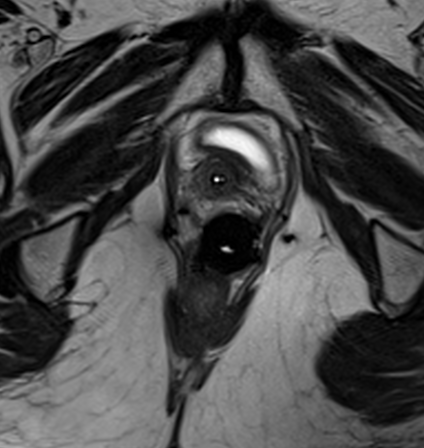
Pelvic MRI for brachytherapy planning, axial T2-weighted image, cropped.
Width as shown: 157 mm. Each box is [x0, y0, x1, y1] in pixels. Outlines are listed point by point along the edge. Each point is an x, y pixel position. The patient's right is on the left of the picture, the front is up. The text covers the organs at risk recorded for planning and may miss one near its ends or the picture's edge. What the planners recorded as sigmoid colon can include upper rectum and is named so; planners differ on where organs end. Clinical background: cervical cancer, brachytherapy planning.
Organs at risk on this image: the bladder. The bladder is 2.9 x 2.3 cm in width and depth on this image.
[{"name": "bladder", "at": "outline 208,122 226,122 257,133 275,166 272,177 266,182 257,180 239,151 204,142 199,131"}]